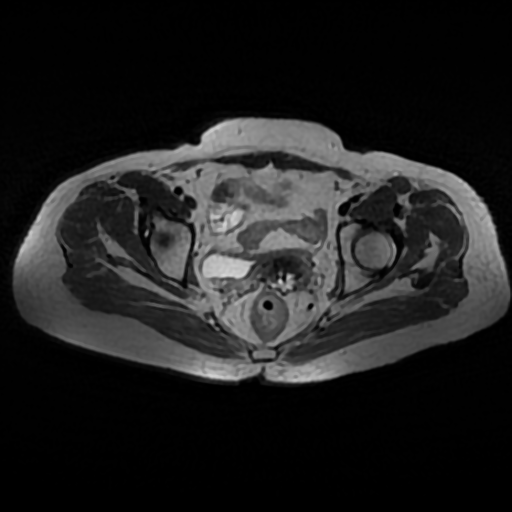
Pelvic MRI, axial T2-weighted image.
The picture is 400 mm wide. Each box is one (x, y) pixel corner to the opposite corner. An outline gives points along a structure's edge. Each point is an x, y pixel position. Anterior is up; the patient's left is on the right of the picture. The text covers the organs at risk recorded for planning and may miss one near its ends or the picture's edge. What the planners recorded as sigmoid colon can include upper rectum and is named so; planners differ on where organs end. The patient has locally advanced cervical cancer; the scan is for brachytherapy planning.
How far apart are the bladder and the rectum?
A gap of 18 mm separates the bladder from the rectum on this image.
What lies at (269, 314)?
Rectum.
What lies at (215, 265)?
Bladder.
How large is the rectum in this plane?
The rectum measures 29 x 39 mm (width x depth).
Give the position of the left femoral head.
Box (355, 231) to (391, 267).
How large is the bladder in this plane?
The bladder measures 49 x 24 mm (width x depth).